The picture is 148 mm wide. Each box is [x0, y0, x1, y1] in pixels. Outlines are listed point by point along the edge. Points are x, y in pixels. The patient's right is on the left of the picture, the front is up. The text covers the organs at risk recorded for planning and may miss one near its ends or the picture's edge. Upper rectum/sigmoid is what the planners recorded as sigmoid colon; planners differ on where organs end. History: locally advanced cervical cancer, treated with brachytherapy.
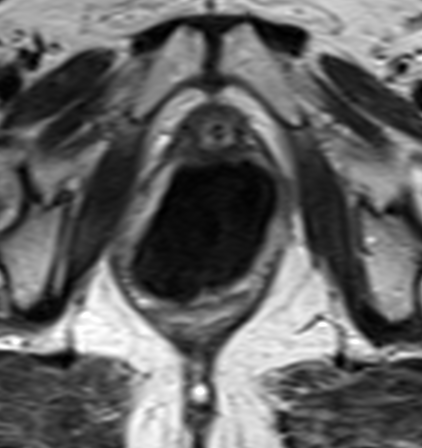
MRI of the female pelvis, axial T2-weighted image, cropped.
The rectum is 36 x 18 mm in width and depth here.
[{"name": "rectum", "at": "box [147, 288, 249, 337]"}]